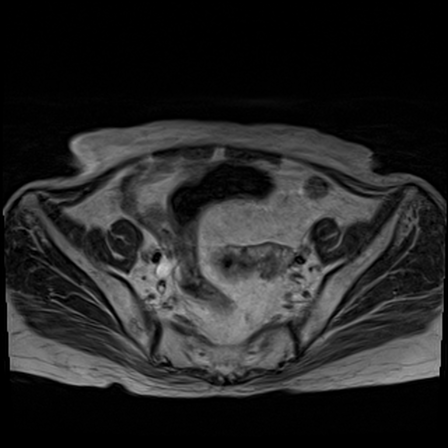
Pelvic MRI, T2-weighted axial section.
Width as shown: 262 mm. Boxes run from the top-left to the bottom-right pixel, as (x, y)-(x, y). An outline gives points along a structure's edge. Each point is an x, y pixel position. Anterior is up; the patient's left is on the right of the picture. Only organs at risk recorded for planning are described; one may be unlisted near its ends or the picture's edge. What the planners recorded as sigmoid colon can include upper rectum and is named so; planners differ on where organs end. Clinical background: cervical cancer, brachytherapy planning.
The slice passes about 5 cm cranial to the center of the femoral heads. The upper rectum/sigmoid colon is seen across the midline.
[{"name": "upper rectum/sigmoid colon", "at": "box (120, 164)-(275, 304)"}]